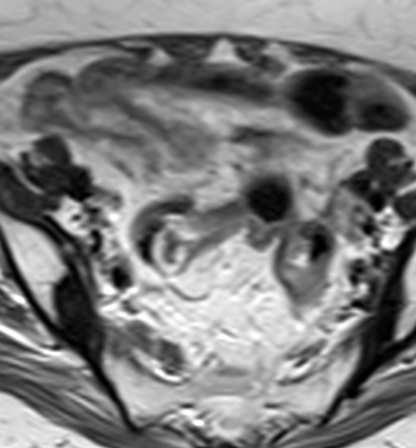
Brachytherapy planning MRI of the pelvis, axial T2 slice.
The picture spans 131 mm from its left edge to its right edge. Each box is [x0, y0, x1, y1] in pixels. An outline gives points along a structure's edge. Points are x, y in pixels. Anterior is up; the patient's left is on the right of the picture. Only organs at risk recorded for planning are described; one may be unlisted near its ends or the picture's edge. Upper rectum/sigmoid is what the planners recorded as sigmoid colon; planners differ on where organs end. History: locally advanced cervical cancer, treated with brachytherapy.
This slice includes the upper rectum/sigmoid. The upper rectum/sigmoid is seen across the midline.
The upper rectum/sigmoid is seen at box [130, 177, 334, 300].